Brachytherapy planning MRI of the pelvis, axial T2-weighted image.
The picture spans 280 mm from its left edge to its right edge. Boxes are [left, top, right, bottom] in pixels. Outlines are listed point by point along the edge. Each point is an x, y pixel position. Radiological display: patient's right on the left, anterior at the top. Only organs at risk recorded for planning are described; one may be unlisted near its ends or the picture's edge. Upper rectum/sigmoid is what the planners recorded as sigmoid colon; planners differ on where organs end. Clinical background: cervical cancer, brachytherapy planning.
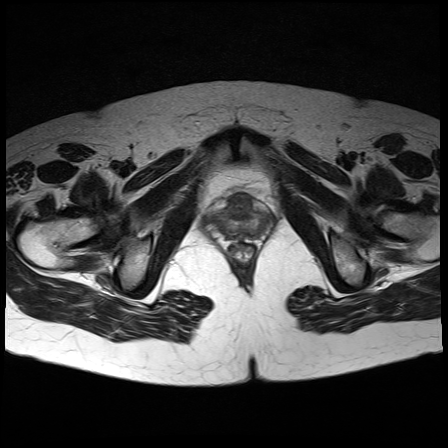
Level: about 2 cm below the center of the femoral heads. The rectum is 2.0 x 1.7 cm in width and depth here.
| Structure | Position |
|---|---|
| rectum | outline 235,242 246,242 253,244 256,247 252,258 243,268 228,262 225,255 226,247 |